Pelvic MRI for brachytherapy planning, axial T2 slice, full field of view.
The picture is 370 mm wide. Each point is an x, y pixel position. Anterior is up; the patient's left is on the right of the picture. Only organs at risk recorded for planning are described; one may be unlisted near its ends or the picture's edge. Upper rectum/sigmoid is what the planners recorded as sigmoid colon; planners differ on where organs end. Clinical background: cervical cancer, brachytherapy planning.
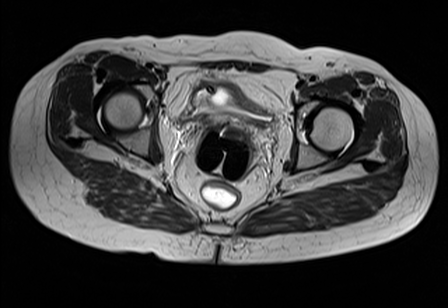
The slice passes about 1 cm cranial to the center of the femoral heads. Organs at risk on this image: the urinary bladder, the rectum and both femoral heads.
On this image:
- Urinary bladder: (212, 97)
- Rectum: (219, 195)
- Right femoral head: (123, 109)
- Left femoral head: (332, 128)